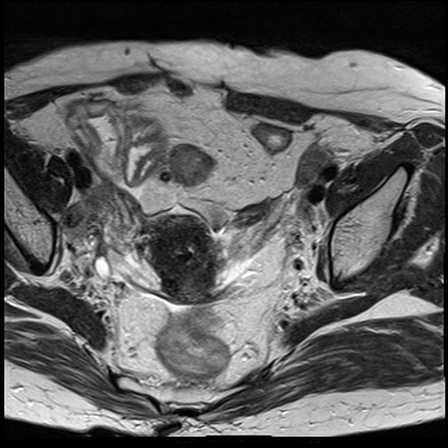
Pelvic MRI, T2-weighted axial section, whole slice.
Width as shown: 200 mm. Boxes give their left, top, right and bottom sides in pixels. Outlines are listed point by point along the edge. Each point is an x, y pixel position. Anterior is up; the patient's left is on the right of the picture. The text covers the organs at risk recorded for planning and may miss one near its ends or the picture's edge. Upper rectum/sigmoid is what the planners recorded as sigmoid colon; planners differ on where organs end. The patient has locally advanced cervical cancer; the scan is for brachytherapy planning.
This image is taken about 3 cm cranial to the center of the femoral heads. The rectum measures 31 x 30 mm (width x depth).
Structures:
- Bladder: box left=161, top=171, right=171, bottom=181
- Rectum: box left=158, top=309, right=227, bottom=376